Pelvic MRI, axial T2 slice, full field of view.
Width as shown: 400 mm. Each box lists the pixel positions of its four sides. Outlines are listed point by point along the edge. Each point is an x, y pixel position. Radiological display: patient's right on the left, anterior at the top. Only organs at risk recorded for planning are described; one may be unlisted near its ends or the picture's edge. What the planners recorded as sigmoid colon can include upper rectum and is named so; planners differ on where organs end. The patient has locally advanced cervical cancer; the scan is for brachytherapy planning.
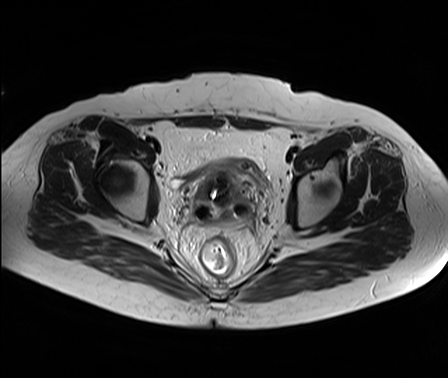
The slice passes about 2.5 cm cranial to the center of the femoral heads. This slice includes the bladder, the rectum and the right femoral head.
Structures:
- Bladder: outline (223, 157) (249, 158) (262, 170) (272, 185) (269, 188) (265, 188) (251, 177) (241, 174) (237, 170) (234, 171) (224, 165) (220, 165) (185, 182) (178, 189) (174, 189) (168, 182) (171, 178) (175, 177) (179, 178) (202, 165)
- Rectum: outline (217, 235) (224, 235) (234, 247) (234, 266) (224, 276) (210, 273) (200, 262) (203, 244)
- Right femoral head: outline (115, 171) (119, 171) (128, 177) (128, 182) (122, 188) (112, 188) (109, 185) (109, 177)